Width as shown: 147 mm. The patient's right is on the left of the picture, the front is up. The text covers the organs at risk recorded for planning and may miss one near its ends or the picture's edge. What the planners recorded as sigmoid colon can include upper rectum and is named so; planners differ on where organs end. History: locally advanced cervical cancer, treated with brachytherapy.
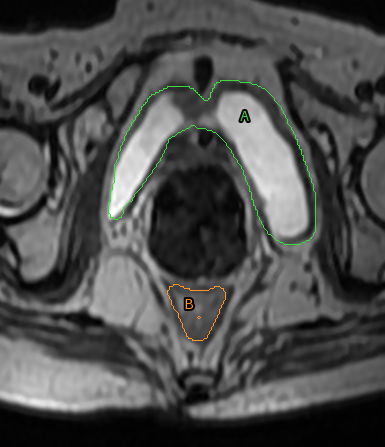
MRI of the female pelvis, axial T2 slice, with some structures outlined and lettered.
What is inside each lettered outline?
A: bladder
B: rectum
The bladder measures 8.0 x 6.3 cm (width x depth). A gap of 27 mm separates the bladder from the rectum on this image.